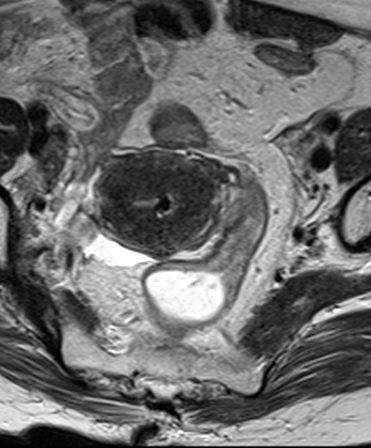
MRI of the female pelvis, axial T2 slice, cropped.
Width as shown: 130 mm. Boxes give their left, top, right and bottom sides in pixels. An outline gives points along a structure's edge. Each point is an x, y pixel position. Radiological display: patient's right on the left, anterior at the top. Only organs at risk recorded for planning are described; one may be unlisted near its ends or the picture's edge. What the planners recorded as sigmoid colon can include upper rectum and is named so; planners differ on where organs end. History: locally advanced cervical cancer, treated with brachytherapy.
The upper rectum/sigmoid lies across the midline.
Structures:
- Upper rectum/sigmoid: outline (250, 181) (265, 195) (268, 222) (259, 245) (250, 252) (232, 304) (200, 329) (168, 329) (157, 323) (143, 302) (147, 270) (165, 261) (195, 261) (211, 254) (225, 232) (232, 204)